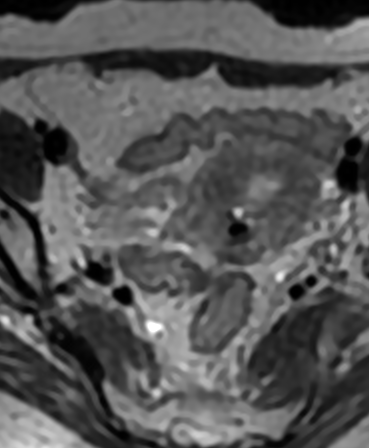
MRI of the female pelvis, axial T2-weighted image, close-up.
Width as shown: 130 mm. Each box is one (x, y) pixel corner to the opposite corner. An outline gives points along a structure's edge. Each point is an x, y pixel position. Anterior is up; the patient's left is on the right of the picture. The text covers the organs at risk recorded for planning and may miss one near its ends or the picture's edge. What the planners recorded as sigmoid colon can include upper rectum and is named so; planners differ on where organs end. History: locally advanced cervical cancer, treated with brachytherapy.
The upper rectum/sigmoid colon lies across the midline.
Upper rectum/sigmoid colon: outline 124,244 158,246 190,256 216,274 248,276 250,294 240,326 212,352 190,346 190,322 206,296 176,294 166,286 150,286 128,276 114,262.